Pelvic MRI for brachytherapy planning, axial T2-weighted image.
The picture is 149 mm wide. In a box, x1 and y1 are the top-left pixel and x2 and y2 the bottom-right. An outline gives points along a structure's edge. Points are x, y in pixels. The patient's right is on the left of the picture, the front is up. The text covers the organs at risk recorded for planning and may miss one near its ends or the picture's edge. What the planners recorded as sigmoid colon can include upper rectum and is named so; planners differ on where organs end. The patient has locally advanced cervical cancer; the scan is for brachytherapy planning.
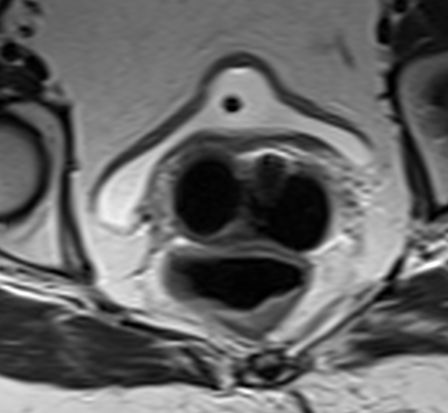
This slice includes the bladder and the rectum. The bladder is 95 x 59 mm in width and depth on this image. The rectum is 49 x 30 mm in width and depth here.
The bladder lies at outline 228,54 259,57 280,85 321,116 361,131 373,147 370,162 358,166 342,153 302,138 190,138 156,166 141,193 141,215 135,225 100,225 91,212 97,184 162,128 193,94 206,66.
The rectum occupies box x1=164 y1=245 x2=312 y2=334.